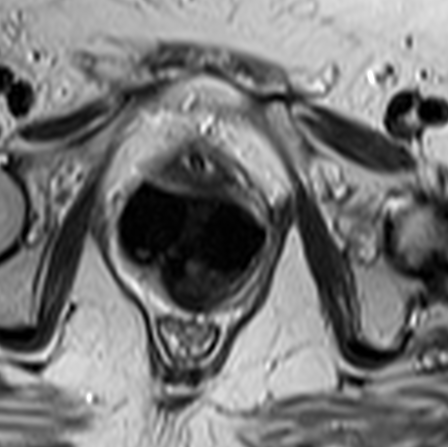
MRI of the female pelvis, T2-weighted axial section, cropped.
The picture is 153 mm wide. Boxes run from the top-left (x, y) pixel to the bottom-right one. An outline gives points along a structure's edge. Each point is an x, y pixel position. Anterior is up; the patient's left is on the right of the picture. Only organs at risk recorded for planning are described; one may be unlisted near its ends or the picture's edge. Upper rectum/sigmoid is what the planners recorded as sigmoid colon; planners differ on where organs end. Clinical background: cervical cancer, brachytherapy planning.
The rectum is 22 x 15 mm in width and depth here.
The rectum is seen at outline 165,319 173,322 213,322 220,330 220,337 202,359 176,359 158,333 158,326.